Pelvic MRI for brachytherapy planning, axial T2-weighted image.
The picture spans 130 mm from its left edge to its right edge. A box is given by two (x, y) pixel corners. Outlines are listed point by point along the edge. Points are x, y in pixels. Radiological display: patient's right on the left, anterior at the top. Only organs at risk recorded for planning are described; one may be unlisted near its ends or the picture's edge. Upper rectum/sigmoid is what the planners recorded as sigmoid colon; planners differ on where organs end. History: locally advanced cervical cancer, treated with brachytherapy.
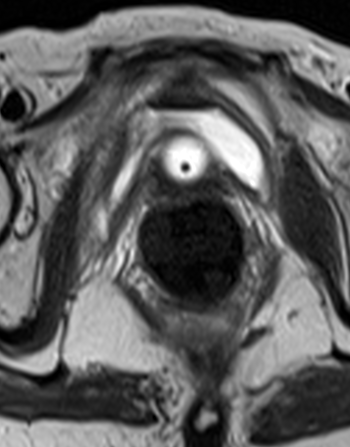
Organs at risk on this slice: the bladder and the rectum. The bladder is 66 x 61 mm in width and depth on this image. The rectum measures 30 x 19 mm (width x depth). The bladder and the rectum lie 31 mm apart at their closest.
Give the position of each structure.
The bladder lies at outline (182, 76) (199, 76) (212, 84) (251, 123) (268, 148) (271, 190) (263, 196) (251, 187) (190, 126) (162, 126) (148, 160) (109, 221) (109, 232) (101, 238) (96, 232) (96, 207) (129, 126) (162, 87).
The rectum occupies outline (162, 299) (187, 315) (210, 315) (232, 304) (238, 310) (238, 318) (221, 338) (207, 346) (199, 346) (190, 343) (162, 315) (160, 304).